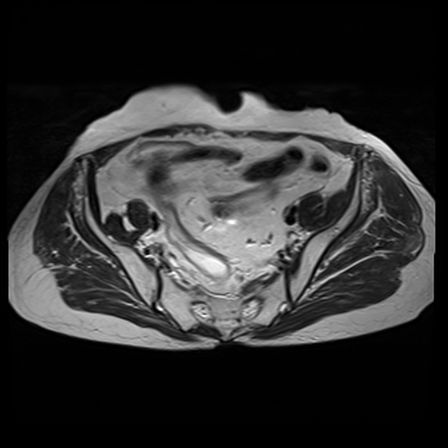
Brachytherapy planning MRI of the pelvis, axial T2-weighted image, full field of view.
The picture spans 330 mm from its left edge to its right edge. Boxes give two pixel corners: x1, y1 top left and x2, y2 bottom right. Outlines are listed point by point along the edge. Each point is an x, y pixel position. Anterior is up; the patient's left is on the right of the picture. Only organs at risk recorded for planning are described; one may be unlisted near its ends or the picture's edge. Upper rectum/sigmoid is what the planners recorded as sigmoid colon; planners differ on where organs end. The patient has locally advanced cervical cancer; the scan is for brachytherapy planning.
This image is taken about 6 cm cranial to the center of the femoral heads. This slice includes the upper rectum/sigmoid. The upper rectum/sigmoid is seen to the patient's right of the midline.
Structures:
- Upper rectum/sigmoid: outline 163,203 170,203 174,207 181,223 195,240 207,245 224,256 230,268 230,273 227,277 210,279 205,276 188,259 182,251 168,240 167,224 161,219 160,214 160,206